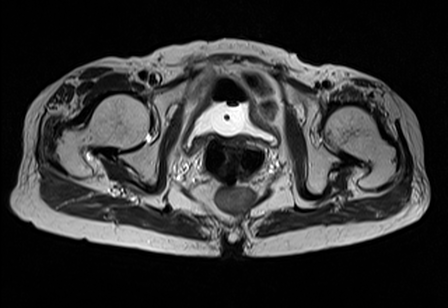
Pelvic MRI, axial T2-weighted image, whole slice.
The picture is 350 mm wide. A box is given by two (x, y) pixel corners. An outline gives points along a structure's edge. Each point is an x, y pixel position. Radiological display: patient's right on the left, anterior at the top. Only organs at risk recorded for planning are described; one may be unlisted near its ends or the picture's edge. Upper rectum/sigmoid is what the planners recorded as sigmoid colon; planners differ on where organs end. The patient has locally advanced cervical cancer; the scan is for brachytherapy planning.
The slice passes about 1 cm caudal to the center of the femoral heads. The urinary bladder measures 79 x 61 mm (width x depth). The rectum is 33 x 22 mm in width and depth here. A gap of 36 mm separates the urinary bladder from the rectum on this image.
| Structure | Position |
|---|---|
| urinary bladder | box (181, 76)-(280, 153) |
| rectum | box (214, 186)-(255, 213) |